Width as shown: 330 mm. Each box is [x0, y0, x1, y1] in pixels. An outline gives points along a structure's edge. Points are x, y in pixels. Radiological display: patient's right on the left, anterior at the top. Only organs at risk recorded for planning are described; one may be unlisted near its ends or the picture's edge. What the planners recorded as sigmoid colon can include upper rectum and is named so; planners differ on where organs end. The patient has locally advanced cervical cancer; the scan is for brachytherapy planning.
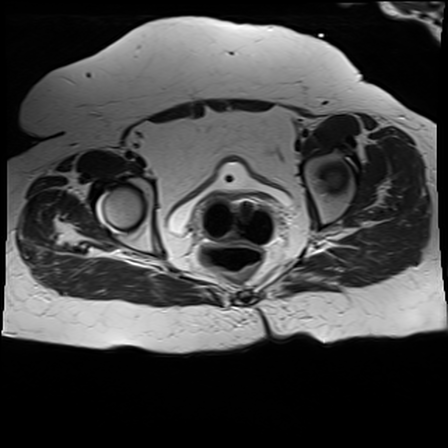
MRI of the female pelvis, axial T2 slice, whole slice.
The slice passes about 1.5 cm above the center of the femoral heads. Organs at risk on this slice: the urinary bladder, the rectum and the right femoral head. The urinary bladder is 9.5 x 5.9 cm in width and depth on this image. The urinary bladder and the rectum lie 15 mm apart at their closest.
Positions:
- Urinary bladder: outline 227,156 241,157 251,170 269,184 287,191 293,198 291,205 286,206 279,200 261,193 210,193 195,206 188,219 188,228 185,233 170,233 165,227 168,214 198,189 212,174 217,161
- Rectum: outline 209,242 252,245 263,252 265,259 255,273 240,282 233,282 200,262 199,249
- Right femoral head: outline 121,189 132,189 137,192 142,199 142,214 139,220 126,227 114,226 105,217 107,196